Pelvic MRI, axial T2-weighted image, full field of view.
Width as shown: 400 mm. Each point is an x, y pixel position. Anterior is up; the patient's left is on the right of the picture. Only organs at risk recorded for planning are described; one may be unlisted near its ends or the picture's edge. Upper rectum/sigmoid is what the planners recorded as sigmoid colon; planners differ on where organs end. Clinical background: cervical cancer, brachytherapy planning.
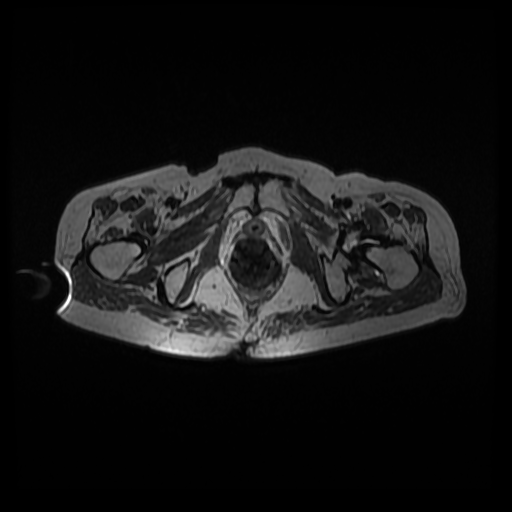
This image is taken about 2 cm below the center of the femoral heads. The urinary bladder measures 14 x 23 mm (width x depth).
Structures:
- Urinary bladder: (279, 224)